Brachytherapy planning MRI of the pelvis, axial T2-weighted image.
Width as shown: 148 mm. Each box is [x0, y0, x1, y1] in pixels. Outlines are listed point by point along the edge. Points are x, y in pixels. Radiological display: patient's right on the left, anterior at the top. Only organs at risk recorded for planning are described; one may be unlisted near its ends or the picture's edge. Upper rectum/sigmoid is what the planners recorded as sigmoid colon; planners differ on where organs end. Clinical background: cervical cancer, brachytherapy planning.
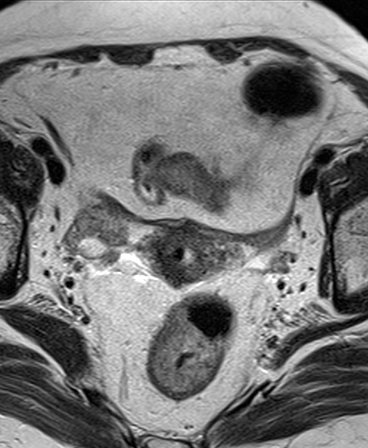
The rectum is 36 x 43 mm in width and depth here.
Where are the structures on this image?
Rectum: box [149, 294, 238, 400].